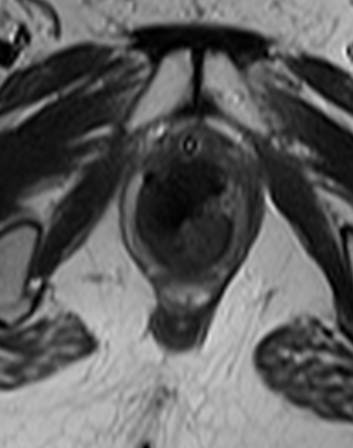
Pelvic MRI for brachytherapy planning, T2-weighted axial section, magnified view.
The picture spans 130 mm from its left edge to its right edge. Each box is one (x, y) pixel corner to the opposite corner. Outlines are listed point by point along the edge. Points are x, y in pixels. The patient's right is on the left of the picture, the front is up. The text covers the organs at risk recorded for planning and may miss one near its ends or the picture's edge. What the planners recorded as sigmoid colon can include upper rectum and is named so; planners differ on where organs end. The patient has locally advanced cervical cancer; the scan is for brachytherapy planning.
The rectum is 2.2 x 1.2 cm in width and depth here.
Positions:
- Rectum: box (156, 279) to (217, 312)